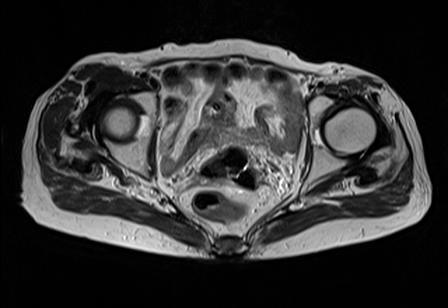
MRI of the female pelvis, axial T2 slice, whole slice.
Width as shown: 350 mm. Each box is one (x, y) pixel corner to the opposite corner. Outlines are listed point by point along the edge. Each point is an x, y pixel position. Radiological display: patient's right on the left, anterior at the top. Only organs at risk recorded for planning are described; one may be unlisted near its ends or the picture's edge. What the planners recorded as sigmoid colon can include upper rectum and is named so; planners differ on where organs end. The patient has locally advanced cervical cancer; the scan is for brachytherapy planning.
This image is taken about 1 cm above the center of the femoral heads. Organs at risk on this image: the urinary bladder, the rectum and both femoral heads. The urinary bladder is 19 x 16 mm in width and depth on this image. The urinary bladder and the rectum lie 56 mm apart at their closest.
The urinary bladder occupies box (202, 99) to (224, 119).
The rectum occupies box (190, 190) to (247, 220).
The right femoral head lies at box (104, 106) to (135, 135).
The left femoral head is seen at box (325, 109) to (374, 150).